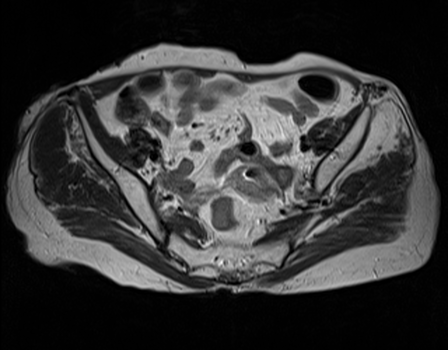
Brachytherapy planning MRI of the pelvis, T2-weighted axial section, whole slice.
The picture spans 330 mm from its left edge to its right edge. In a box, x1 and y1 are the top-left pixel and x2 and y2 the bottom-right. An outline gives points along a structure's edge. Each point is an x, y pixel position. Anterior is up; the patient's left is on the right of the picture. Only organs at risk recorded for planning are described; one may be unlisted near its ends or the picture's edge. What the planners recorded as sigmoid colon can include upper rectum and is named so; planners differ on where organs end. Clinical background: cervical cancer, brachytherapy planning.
This image is taken about 5.5 cm above the center of the femoral heads. The upper rectum/sigmoid colon lies to the patient's right of the midline.
The upper rectum/sigmoid colon is seen at box x1=211 y1=196 x2=234 y2=229.